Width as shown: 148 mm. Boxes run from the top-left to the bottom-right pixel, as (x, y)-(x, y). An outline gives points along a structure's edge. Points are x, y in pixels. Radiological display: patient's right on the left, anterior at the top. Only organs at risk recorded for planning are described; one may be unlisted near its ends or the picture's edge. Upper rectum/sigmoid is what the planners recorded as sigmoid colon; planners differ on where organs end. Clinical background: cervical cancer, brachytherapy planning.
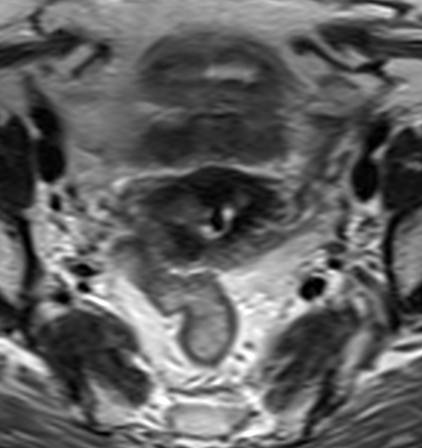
Brachytherapy planning MRI of the pelvis, T2-weighted axial section, magnified view.
Organs at risk on this slice: the bladder and the upper rectum/sigmoid colon. The bladder measures 55 x 48 mm (width x depth).
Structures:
- Bladder: box (132, 32)-(287, 169)
- Upper rectum/sigmoid colon: box (115, 238)-(237, 357)